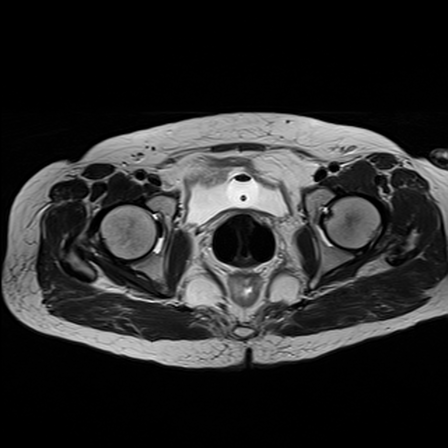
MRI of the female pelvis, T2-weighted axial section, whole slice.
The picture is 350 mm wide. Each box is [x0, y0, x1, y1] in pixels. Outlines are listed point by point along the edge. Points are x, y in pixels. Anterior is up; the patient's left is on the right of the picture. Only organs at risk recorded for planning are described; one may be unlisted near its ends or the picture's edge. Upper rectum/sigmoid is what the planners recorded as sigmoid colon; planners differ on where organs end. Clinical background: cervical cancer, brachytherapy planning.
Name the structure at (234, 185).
Bladder.
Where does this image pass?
This image is taken near the widest part of the femoral heads.
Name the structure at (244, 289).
Rectum.
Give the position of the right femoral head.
Box [99, 204, 156, 258].
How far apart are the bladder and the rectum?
The bladder and the rectum lie 44 mm apart at their closest.
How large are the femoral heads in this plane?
On this section the femoral heads are 46 mm (right) and 44 mm (left) across.